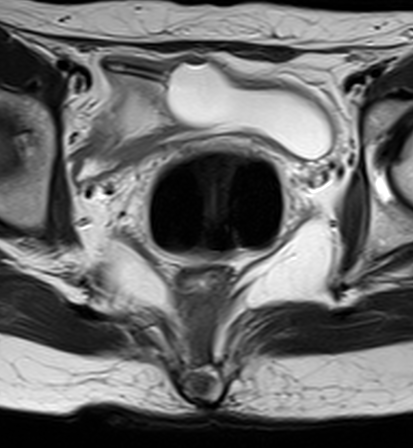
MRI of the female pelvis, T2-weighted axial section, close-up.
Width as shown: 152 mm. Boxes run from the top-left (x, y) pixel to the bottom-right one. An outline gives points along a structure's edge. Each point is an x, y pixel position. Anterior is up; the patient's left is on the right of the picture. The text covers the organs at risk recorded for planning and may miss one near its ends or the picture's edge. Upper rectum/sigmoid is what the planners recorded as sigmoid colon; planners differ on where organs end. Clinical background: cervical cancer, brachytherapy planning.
This slice includes the urinary bladder and the rectum. The urinary bladder is 65 x 38 mm in width and depth on this image. The rectum is 22 x 37 mm in width and depth here. The urinary bladder and the rectum lie 47 mm apart at their closest.
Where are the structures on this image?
The urinary bladder occupies box (160, 56) to (336, 159).
Rectum: box (177, 266) to (235, 364).